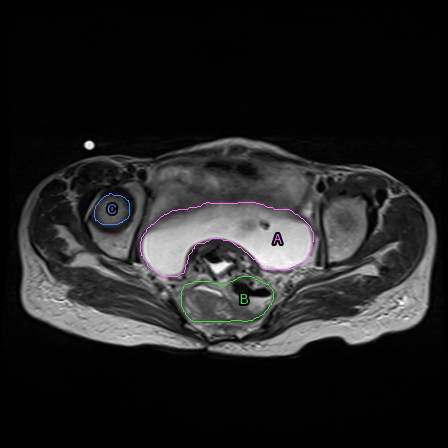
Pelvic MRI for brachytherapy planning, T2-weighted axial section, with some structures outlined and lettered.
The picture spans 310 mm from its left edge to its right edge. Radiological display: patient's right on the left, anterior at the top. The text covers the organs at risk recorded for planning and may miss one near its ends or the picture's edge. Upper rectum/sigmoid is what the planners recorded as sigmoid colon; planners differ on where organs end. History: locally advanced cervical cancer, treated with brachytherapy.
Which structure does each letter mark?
A: bladder
B: upper rectum/sigmoid
C: right femoral head
The slice passes about 2 cm above the center of the femoral heads. The bladder is 120 x 52 mm in width and depth on this image. The upper rectum/sigmoid lies across the midline. The upper rectum/sigmoid lies 8 mm from the bladder.